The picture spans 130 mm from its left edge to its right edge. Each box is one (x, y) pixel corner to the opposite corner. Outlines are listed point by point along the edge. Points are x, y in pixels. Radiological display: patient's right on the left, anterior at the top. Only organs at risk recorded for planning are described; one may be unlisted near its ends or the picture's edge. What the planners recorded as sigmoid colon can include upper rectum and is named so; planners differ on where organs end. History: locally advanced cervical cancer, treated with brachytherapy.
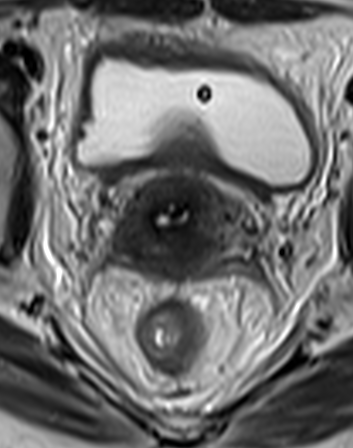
MRI of the female pelvis, axial T2 slice.
The rectum is 22 x 29 mm in width and depth here.
Positions:
- Bladder: box (75, 34) to (318, 186)
- Rectum: box (139, 299) to (200, 376)